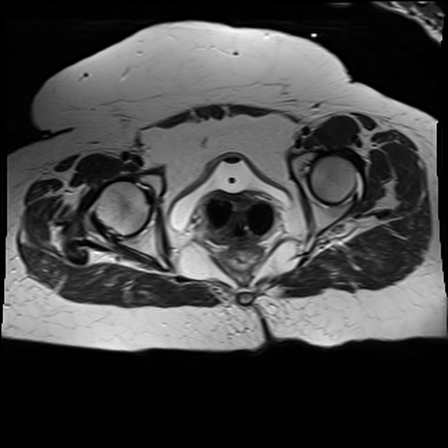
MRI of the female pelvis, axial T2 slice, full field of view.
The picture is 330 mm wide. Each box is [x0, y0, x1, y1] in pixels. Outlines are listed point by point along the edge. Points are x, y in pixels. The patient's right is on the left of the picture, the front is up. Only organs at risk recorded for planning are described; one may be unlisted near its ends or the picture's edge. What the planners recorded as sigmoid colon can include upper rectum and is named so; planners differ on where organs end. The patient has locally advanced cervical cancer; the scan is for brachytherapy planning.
Level: near the center of the femoral heads. The rectum measures 3.5 x 1.8 cm (width x depth). A gap of 29 mm separates the bladder from the rectum on this image. On this section the femoral heads are 4.1 cm (right) and 3.7 cm (left) across.
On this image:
- Bladder: outline 231,151 244,156 270,182 283,186 291,196 290,205 279,205 249,189 238,192 228,192 223,189 214,191 195,205 182,231 175,233 170,230 167,224 167,212 170,205 200,175 210,161
- Rectum: outline 220,248 258,248 261,249 262,255 255,265 240,270 230,266 217,256 216,252
- Right femoral head: outline 114,181 123,181 139,186 147,200 147,217 144,223 130,233 119,233 114,230 105,224 97,213 97,207 105,186
- Left femoral head: outline 328,156 340,157 354,168 354,181 349,192 335,203 321,200 312,189 312,171 318,161